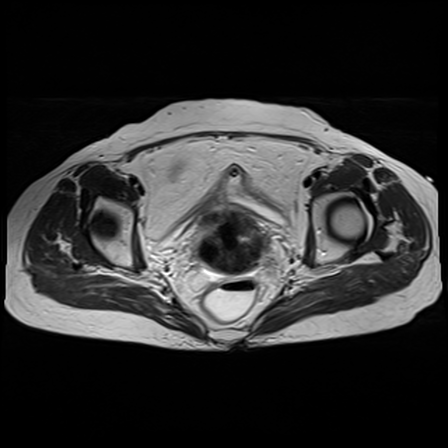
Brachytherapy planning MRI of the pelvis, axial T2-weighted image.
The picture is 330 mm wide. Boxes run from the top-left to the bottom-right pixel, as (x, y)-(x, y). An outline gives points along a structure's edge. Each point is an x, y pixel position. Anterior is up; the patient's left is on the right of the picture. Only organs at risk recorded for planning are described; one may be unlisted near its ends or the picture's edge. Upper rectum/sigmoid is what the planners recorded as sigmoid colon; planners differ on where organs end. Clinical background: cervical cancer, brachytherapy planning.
The slice passes about 1.5 cm above the center of the femoral heads. A gap of 43 mm separates the urinary bladder from the rectum on this image.
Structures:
- Urinary bladder: outline (231, 164) (235, 164) (244, 170) (251, 189) (270, 202) (289, 220) (289, 224) (286, 226) (273, 223) (238, 203) (221, 203) (207, 209) (178, 237) (171, 238) (168, 228) (199, 203) (210, 186)
- Rectum: box (202, 277)-(258, 324)
- Left femoral head: box (332, 203)-(363, 236)